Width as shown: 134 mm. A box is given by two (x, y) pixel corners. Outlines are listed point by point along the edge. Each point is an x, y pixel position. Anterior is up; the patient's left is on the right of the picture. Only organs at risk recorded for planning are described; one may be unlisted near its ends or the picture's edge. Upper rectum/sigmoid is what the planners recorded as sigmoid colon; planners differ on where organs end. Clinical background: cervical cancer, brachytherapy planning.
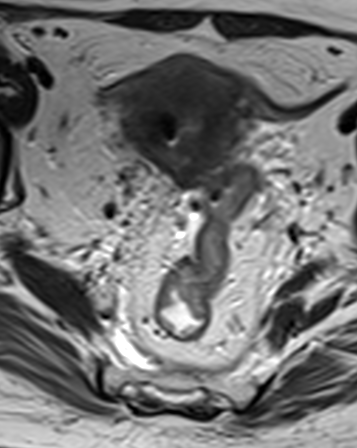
Pelvic MRI for brachytherapy planning, T2-weighted axial section, magnified view.
The upper rectum/sigmoid colon lies across the midline.
Positions:
- Upper rectum/sigmoid colon: outline (238, 167) (252, 170) (258, 182) (232, 224) (227, 244) (227, 272) (213, 294) (204, 328) (193, 340) (176, 340) (153, 320) (159, 289) (182, 258) (196, 255) (198, 230) (207, 221) (207, 201)